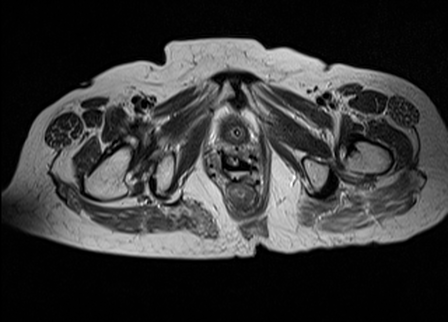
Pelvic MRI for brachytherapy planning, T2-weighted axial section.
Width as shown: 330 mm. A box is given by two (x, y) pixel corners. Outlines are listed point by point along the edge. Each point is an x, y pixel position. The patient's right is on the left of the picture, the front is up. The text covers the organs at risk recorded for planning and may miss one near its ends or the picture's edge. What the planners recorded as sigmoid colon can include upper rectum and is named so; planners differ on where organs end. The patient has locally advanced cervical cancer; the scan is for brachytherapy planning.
This image is taken about 3.5 cm caudal to the center of the femoral heads. The rectum measures 22 x 23 mm (width x depth).
The rectum lies at box (227, 181)-(255, 210).